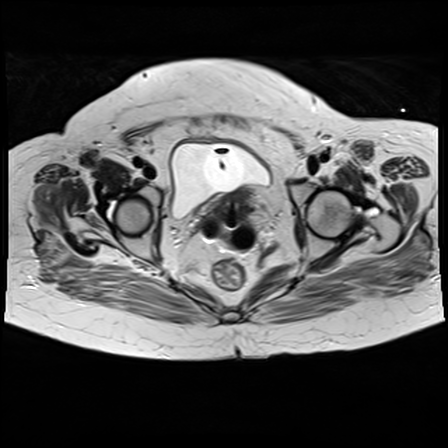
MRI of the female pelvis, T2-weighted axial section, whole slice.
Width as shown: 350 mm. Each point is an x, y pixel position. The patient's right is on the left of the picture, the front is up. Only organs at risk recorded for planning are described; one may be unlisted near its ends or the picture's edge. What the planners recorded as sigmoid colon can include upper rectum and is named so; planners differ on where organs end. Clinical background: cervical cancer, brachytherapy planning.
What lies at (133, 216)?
Right femoral head.
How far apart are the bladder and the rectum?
The urinary bladder and the rectum lie 42 mm apart at their closest.
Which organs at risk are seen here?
Organs at risk on this slice: the urinary bladder, the rectum and both femoral heads.
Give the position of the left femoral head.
(331, 212).
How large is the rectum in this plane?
The rectum measures 25 x 25 mm (width x depth).
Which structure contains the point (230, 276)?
Rectum.